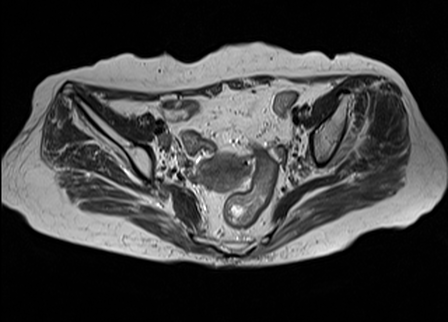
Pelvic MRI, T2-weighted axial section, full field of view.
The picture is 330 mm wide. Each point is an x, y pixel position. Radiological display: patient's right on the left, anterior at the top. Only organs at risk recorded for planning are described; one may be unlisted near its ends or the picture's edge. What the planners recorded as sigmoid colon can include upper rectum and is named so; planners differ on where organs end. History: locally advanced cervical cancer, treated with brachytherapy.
The slice passes about 3.5 cm cranial to the center of the femoral heads.
Upper rectum/sigmoid colon: (242, 209).